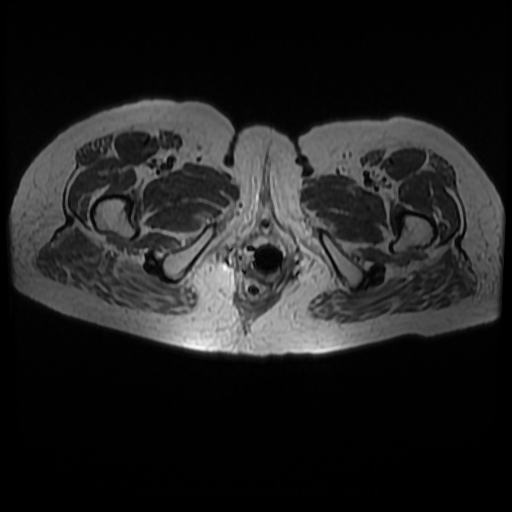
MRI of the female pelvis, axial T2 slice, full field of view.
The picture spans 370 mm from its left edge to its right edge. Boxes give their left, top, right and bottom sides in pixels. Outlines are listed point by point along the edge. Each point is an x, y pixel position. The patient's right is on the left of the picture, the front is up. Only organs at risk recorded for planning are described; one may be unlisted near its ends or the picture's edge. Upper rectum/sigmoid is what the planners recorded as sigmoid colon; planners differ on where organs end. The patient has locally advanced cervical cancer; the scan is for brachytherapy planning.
The slice passes about 5 cm caudal to the center of the femoral heads. The rectum is 21 x 20 mm in width and depth here.
Structures:
- Rectum: outline (251, 275) (264, 282) (269, 282) (272, 285) (268, 295) (260, 302) (249, 301) (244, 292) (244, 279)